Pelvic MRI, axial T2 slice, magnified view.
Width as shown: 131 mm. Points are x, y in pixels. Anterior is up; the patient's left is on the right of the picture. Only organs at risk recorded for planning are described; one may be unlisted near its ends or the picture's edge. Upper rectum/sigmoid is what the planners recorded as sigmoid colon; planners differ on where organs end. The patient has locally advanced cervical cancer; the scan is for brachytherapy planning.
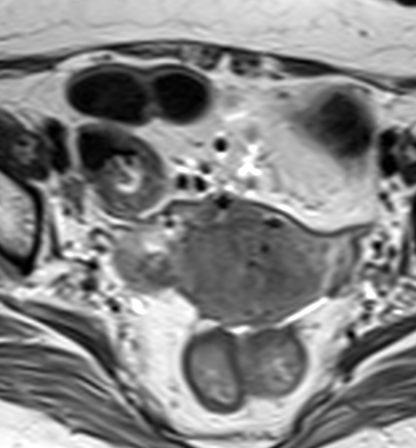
Organs at risk on this image: the rectum. The rectum is 38 x 28 mm in width and depth here.
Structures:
- Rectum: (223, 371)